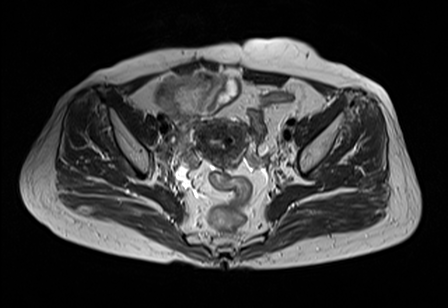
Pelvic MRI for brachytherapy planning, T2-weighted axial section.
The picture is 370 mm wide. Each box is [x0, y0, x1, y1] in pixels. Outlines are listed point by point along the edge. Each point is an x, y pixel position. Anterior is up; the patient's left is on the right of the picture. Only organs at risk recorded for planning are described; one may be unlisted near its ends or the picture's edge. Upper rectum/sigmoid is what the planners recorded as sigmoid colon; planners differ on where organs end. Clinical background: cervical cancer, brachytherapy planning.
Level: about 4 cm above the center of the femoral heads. The upper rectum/sigmoid colon is seen across the midline.
[{"name": "upper rectum/sigmoid colon", "at": "box [207, 172, 252, 231]"}]